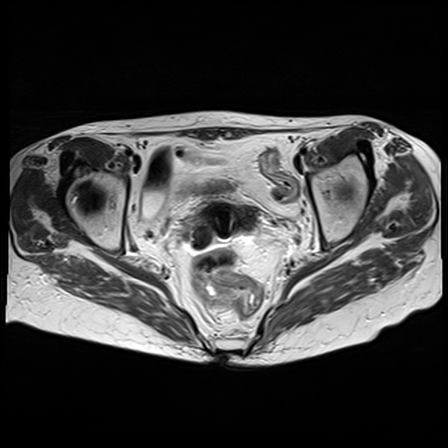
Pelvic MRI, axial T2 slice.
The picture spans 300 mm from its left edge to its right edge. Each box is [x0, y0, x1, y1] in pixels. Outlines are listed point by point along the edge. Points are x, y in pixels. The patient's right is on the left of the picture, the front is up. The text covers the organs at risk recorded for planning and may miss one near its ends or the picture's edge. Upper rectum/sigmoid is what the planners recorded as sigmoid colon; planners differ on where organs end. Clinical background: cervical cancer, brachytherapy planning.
Level: about 2.5 cm above the center of the femoral heads.
Structures:
- Urinary bladder: box [174, 141, 227, 167]
- Rectum: box [190, 248, 264, 317]